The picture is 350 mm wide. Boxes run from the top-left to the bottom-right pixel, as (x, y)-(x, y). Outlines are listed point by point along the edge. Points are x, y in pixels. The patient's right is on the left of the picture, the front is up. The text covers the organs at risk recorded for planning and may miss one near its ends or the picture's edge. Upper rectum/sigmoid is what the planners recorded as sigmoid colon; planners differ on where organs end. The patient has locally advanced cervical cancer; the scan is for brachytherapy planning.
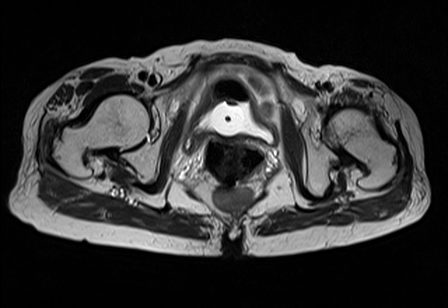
MRI of the female pelvis, T2-weighted axial section.
The slice passes about 1.5 cm caudal to the center of the femoral heads. The rectum is 35 x 21 mm in width and depth here. A gap of 33 mm separates the urinary bladder from the rectum on this image.
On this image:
- Urinary bladder: outline (224, 76) (240, 79) (251, 90) (259, 115) (277, 130) (277, 140) (265, 143) (241, 133) (224, 136) (212, 132) (195, 151) (186, 151) (184, 139) (195, 108) (210, 86)
- Rectum: outline (219, 186) (251, 189) (254, 192) (254, 196) (241, 210) (230, 212) (217, 207) (210, 200) (212, 192)